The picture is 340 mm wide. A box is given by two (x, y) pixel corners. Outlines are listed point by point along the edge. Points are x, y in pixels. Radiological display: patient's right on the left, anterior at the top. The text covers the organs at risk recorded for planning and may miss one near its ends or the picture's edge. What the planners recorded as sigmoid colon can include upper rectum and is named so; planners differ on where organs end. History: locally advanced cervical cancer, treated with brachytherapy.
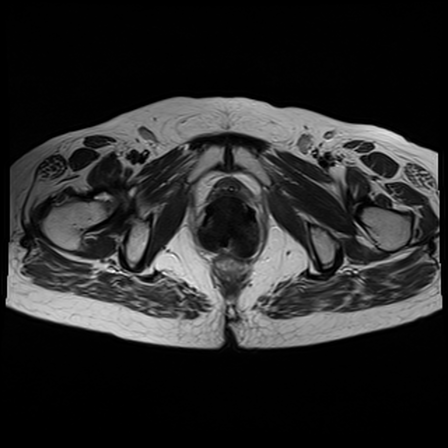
Pelvic MRI for brachytherapy planning, axial T2 slice.
Level: about 3 cm below the center of the femoral heads. The rectum measures 22 x 12 mm (width x depth).
Rectum: outline (219, 256) (237, 258) (242, 263) (242, 268) (240, 270) (224, 270) (214, 263).